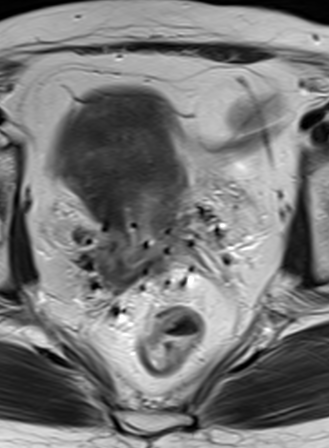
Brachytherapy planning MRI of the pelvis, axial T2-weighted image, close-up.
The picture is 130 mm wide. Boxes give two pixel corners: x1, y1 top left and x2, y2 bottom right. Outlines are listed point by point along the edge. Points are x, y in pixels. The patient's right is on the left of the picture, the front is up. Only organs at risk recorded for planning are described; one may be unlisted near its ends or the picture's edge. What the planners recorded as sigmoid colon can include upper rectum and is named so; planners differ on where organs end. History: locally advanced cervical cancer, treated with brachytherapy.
The rectum is 29 x 27 mm in width and depth here.
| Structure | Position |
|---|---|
| rectum | outline 165,307 200,312 207,332 198,348 176,368 167,374 154,374 140,359 136,343 144,325 |